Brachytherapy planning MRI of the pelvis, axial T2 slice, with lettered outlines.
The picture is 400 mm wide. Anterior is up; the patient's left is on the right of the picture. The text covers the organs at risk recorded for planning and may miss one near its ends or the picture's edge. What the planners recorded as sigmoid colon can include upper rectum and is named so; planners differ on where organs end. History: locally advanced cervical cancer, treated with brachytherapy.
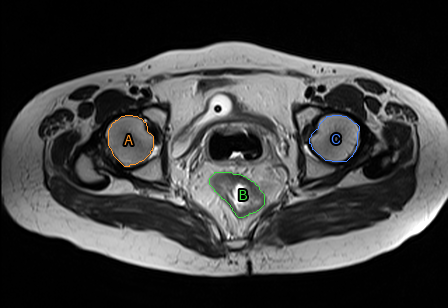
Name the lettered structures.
A: right femoral head
B: rectum
C: left femoral head
The slice passes near the center of the femoral heads. The urinary bladder measures 101 x 61 mm (width x depth). In this plane the right femoral head is 47 mm across and the left 48 mm.